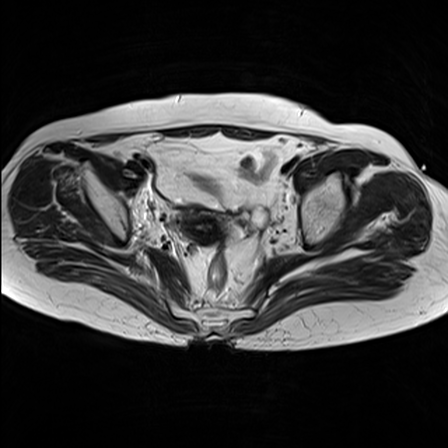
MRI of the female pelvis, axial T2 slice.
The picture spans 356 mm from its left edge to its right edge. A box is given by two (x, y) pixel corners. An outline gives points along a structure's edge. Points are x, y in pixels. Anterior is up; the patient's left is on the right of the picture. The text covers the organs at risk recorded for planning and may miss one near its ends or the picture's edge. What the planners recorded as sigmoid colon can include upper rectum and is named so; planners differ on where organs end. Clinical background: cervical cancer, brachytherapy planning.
Level: about 3 cm cranial to the center of the femoral heads. Organs at risk on this slice: the upper rectum/sigmoid.
Structures:
- Upper rectum/sigmoid: outline (221, 241) (226, 244) (223, 255) (226, 259) (227, 276) (221, 290) (216, 294) (212, 289) (206, 286) (206, 270) (210, 259) (216, 252) (216, 247)